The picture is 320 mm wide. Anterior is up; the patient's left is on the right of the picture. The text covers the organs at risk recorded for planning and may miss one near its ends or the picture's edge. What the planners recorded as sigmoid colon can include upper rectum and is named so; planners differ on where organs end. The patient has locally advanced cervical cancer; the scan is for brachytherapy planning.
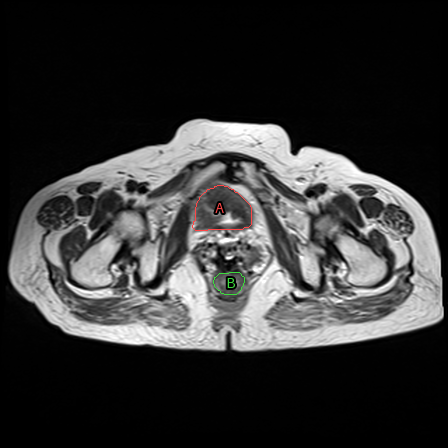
Brachytherapy planning MRI of the pelvis, axial T2-weighted image, with lettered outlines.
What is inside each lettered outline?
A: bladder
B: rectum
The slice passes about 1.5 cm below the center of the femoral heads. The bladder is 4.3 x 3.3 cm in width and depth on this image.